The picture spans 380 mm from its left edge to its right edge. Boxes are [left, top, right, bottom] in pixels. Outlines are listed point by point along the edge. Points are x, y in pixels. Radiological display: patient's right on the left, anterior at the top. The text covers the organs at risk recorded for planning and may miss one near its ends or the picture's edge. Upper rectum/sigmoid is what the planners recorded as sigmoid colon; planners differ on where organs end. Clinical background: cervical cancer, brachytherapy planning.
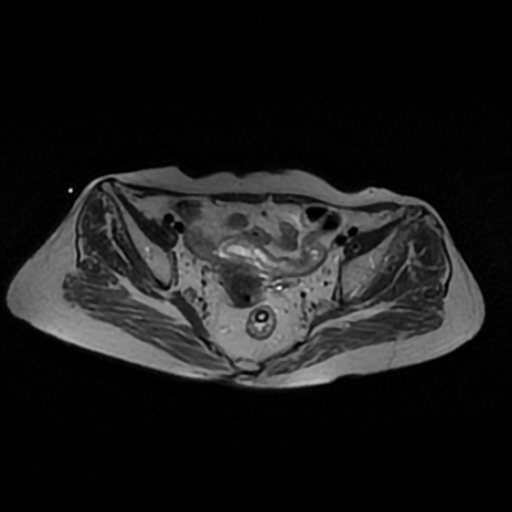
MRI of the female pelvis, axial T2 slice, full field of view.
Level: about 3 cm above the center of the femoral heads. Organs at risk on this slice: the urinary bladder and the rectum. The urinary bladder is 6 x 6 mm in width and depth on this image.
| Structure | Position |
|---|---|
| urinary bladder | box [261, 210, 268, 217] |
| rectum | box [247, 305, 276, 339] |